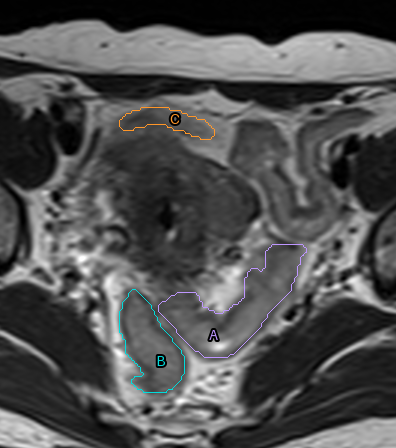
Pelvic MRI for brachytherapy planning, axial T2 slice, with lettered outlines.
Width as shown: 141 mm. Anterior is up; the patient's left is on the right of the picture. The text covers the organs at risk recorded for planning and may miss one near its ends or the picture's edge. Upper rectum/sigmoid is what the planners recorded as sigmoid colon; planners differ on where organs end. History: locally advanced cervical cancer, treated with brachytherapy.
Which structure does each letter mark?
A: upper rectum/sigmoid
B: upper rectum/sigmoid
C: bladder
The bladder measures 34 x 12 mm (width x depth). This slice cuts the upper rectum/sigmoid in two places.